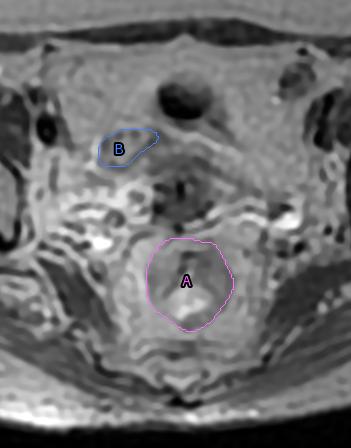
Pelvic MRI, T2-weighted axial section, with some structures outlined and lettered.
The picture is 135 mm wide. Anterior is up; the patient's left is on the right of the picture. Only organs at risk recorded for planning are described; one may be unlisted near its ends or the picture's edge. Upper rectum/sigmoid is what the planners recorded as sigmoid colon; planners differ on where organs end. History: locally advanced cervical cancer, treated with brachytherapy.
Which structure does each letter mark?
A: rectum
B: bladder
The bladder is 23 x 14 mm in width and depth on this image.